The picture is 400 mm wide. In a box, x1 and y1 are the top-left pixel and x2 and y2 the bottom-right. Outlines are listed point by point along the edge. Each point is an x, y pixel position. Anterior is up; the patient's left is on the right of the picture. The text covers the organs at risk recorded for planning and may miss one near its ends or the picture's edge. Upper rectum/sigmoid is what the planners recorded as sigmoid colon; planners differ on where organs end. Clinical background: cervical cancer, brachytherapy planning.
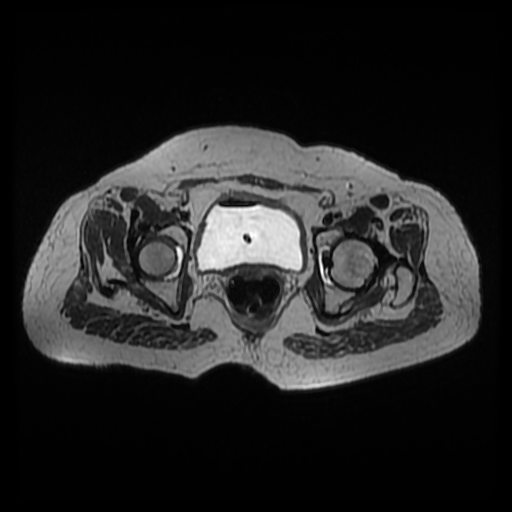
Pelvic MRI for brachytherapy planning, T2-weighted axial section, whole slice.
The slice passes near the center of the femoral heads. The bladder measures 8.9 x 6.3 cm (width x depth).
[{"name": "bladder", "at": "outline 227,192 262,196 291,209 299,217 305,231 305,267 293,271 270,265 239,265 224,271 198,271 193,256 194,240 209,209"}, {"name": "right femoral head", "at": "outline 153,241 165,243 173,250 173,261 170,267 159,275 148,275 139,268 140,251 145,245"}, {"name": "left femoral head", "at": "outline 346,239 365,242 376,255 376,263 368,277 362,284 352,288 339,285 331,275 332,250"}]